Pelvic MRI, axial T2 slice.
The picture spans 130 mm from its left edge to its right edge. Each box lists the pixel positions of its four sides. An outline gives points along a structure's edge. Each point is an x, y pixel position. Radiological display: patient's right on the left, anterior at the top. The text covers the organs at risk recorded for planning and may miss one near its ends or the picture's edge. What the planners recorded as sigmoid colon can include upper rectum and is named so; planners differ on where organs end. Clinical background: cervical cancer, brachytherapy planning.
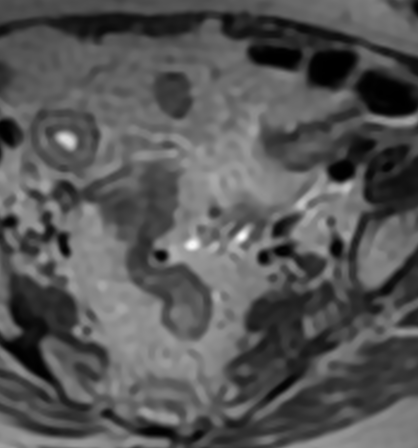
Organs at risk on this image: the upper rectum/sigmoid.
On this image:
- Upper rectum/sigmoid: outline (156, 163) (175, 175) (178, 189) (170, 223) (154, 249) (154, 261) (158, 268) (187, 266) (204, 285) (209, 295) (209, 318) (204, 330) (194, 338) (182, 338) (168, 328) (163, 302) (142, 287) (130, 271) (146, 216) (144, 178)